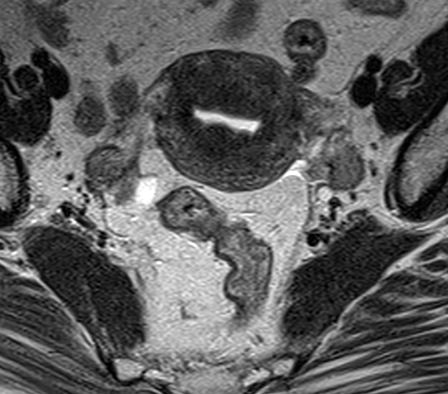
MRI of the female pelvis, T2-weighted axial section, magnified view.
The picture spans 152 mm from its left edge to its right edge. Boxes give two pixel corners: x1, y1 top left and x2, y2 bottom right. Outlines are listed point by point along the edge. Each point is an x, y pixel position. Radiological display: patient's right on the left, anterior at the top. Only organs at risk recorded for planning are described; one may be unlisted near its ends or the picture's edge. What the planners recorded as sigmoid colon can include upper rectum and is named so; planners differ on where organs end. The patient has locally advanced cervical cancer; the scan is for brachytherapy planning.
The upper rectum/sigmoid colon lies across the midline.
On this image:
- Upper rectum/sigmoid colon: outline 183,188 206,197 230,223 241,223 269,249 265,289 243,324 238,322 236,304 227,293 232,263 218,252 214,238 201,236 194,229 173,229 159,218 160,201